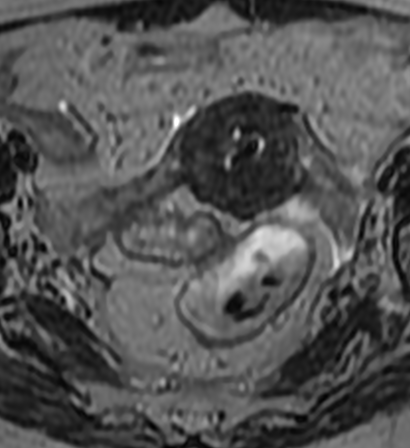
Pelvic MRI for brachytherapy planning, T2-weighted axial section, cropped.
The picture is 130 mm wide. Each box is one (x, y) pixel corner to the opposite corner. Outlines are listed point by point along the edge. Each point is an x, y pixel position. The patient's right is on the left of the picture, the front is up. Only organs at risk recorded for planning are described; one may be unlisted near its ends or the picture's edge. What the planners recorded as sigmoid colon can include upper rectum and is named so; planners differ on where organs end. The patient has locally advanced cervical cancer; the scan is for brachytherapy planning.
This slice includes the upper rectum/sigmoid.
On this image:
- Upper rectum/sigmoid: outline 273,216 308,233 306,279 251,334 229,344 196,340 176,312 182,283 212,249